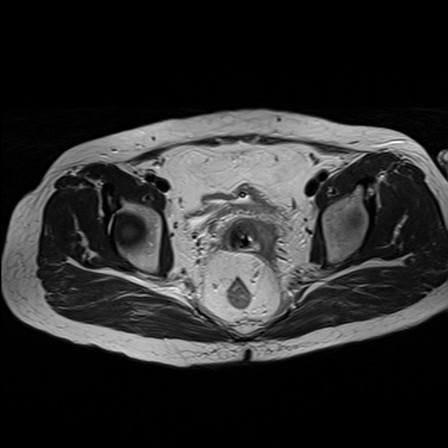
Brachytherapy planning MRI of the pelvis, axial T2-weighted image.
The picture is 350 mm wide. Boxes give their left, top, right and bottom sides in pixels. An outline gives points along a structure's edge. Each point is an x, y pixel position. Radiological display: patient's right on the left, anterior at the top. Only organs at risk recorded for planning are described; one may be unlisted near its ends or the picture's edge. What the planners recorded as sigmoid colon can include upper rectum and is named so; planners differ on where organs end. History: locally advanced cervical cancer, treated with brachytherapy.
The slice passes about 2.5 cm above the center of the femoral heads. Organs at risk on this slice: the urinary bladder, the rectum and both femoral heads. The rectum measures 19 x 24 mm (width x depth).
[{"name": "urinary bladder", "at": "outline (242, 184) (254, 188) (269, 206) (275, 206) (277, 210) (275, 213) (226, 214) (195, 233) (189, 230) (186, 220) (192, 212) (205, 209) (200, 200) (203, 196) (233, 193)"}, {"name": "rectum", "at": "box left=227, top=277, right=250, bottom=307"}, {"name": "right femoral head", "at": "box left=116, top=213, right=143, bottom=244"}, {"name": "left femoral head", "at": "box left=347, top=210, right=362, bottom=226"}]